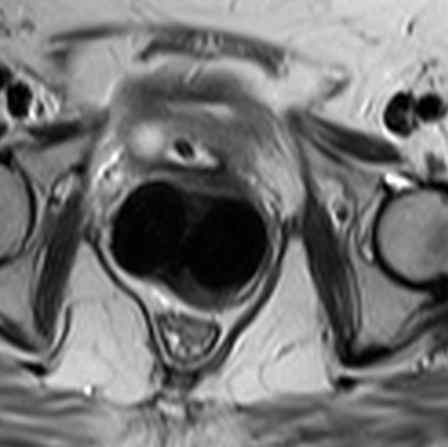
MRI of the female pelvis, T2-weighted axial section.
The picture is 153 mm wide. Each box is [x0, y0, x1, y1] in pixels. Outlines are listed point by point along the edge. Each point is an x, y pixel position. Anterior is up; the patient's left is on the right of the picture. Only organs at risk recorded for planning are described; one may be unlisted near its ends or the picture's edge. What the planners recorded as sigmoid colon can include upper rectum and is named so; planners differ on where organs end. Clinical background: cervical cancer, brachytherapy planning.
The urinary bladder and the rectum lie 53 mm apart at their closest.
[{"name": "urinary bladder", "at": "outline 191,78 209,78 253,96 271,122 268,133 253,136 235,125 184,122 165,133 155,158 147,162 129,158 122,136 122,122 129,107 151,93"}, {"name": "rectum", "at": "outline 165,315 209,322 217,330 213,344 198,359 176,359 158,337"}]